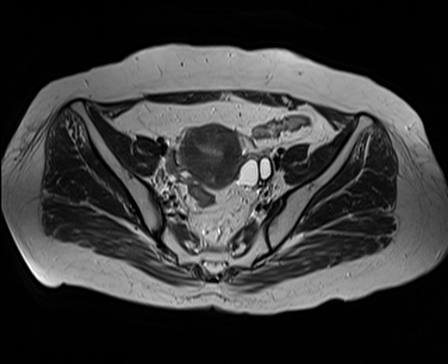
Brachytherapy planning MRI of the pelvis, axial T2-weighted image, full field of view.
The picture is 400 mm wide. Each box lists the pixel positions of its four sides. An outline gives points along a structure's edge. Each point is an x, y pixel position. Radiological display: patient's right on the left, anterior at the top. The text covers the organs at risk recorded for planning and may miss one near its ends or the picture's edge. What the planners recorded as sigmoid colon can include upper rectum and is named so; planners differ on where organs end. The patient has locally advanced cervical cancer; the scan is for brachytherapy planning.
The slice passes about 6.5 cm above the center of the femoral heads. The upper rectum/sigmoid is seen to the patient's right of the midline.
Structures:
- Upper rectum/sigmoid: box left=188, top=183, right=215, bottom=206